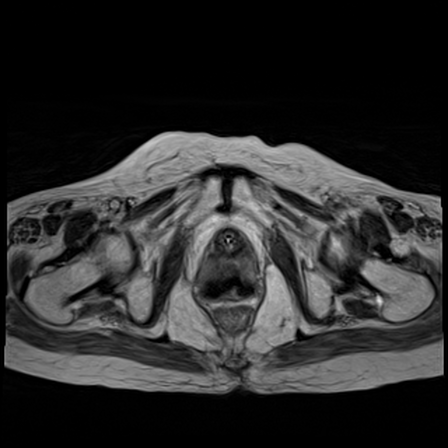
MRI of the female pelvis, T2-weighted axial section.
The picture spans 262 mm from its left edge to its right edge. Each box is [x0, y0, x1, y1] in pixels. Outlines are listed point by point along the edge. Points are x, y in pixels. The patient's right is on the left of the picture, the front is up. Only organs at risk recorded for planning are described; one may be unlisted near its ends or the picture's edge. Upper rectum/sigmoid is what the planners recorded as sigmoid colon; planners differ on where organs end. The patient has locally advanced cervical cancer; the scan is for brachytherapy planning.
This image is taken about 2 cm below the center of the femoral heads. The rectum measures 22 x 16 mm (width x depth).
The rectum occupies outline 221,307 247,307 251,310 252,318 241,332 230,333 223,329 216,321 216,312.